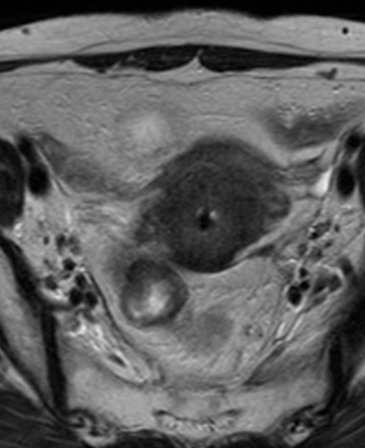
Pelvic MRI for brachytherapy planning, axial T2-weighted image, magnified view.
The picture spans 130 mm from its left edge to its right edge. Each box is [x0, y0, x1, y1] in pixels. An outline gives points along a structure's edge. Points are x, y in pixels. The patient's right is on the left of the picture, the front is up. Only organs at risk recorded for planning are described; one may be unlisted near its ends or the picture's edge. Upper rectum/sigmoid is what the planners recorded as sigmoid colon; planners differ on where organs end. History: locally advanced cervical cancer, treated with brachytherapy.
The upper rectum/sigmoid colon lies to the patient's right of the midline.
The urinary bladder occupies outline 143,100 168,107 174,118 174,138 147,154 129,154 116,138 116,123 125,109.
The upper rectum/sigmoid colon is seen at outline 138,263 163,265 181,281 181,303 156,321 138,321 123,310 129,272.